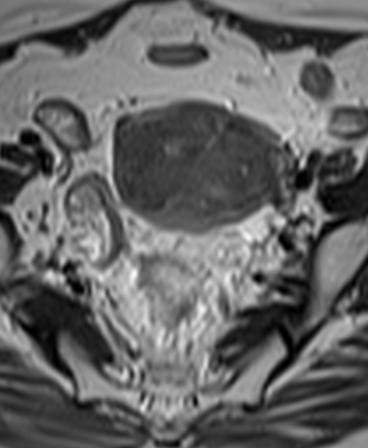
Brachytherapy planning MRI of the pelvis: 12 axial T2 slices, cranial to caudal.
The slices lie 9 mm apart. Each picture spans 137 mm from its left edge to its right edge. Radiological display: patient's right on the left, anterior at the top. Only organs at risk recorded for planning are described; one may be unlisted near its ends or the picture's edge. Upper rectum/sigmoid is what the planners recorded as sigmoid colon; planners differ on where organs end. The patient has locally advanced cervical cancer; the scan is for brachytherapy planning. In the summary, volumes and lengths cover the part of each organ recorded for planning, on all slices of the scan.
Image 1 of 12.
Organs at risk on this slice: the upper rectum/sigmoid. The upper rectum/sigmoid appears as two separate parts on this slice.
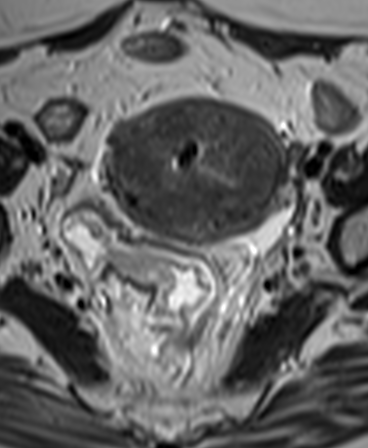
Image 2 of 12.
Organs at risk on this slice: the upper rectum/sigmoid. The upper rectum/sigmoid lies across the midline.
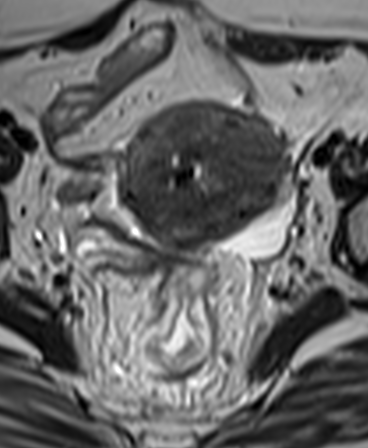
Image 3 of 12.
Organs at risk on this image: the upper rectum/sigmoid. The upper rectum/sigmoid is seen across the midline.
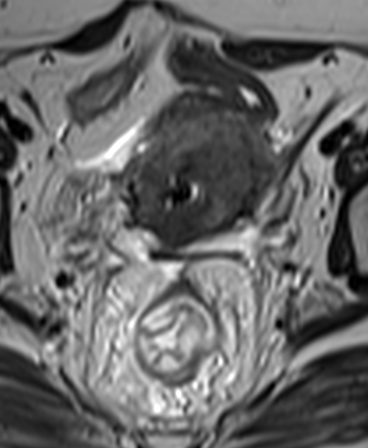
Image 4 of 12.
This slice includes the bladder and the rectum. The bladder is 41 x 33 mm in width and depth on this image.
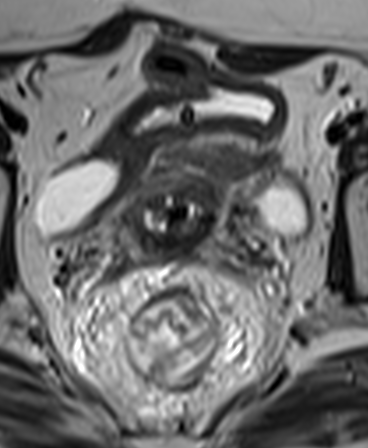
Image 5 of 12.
Organs at risk on this image: the bladder and the rectum. The rectum measures 34 x 39 mm (width x depth). A gap of 37 mm separates the bladder from the rectum on this image.
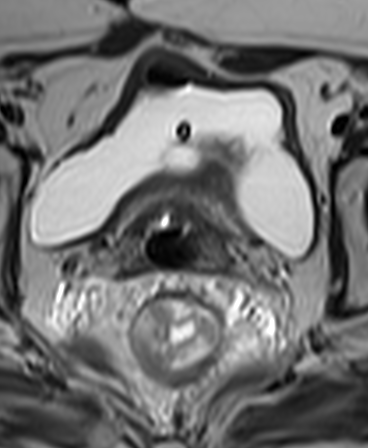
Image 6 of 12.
Organs at risk on this image: the bladder and the rectum. The rectum is 34 x 35 mm in width and depth here. The bladder and the rectum lie 33 mm apart at their closest.
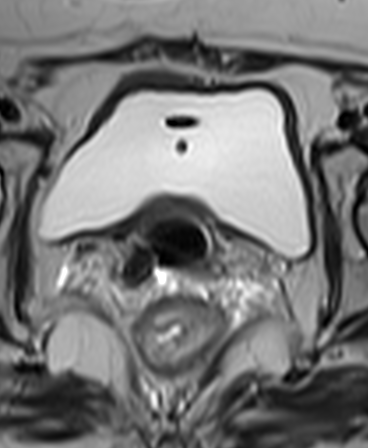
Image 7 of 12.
Organs at risk on this image: the bladder and the rectum. The bladder is 104 x 72 mm in width and depth on this image. The bladder and the rectum lie 26 mm apart at their closest.
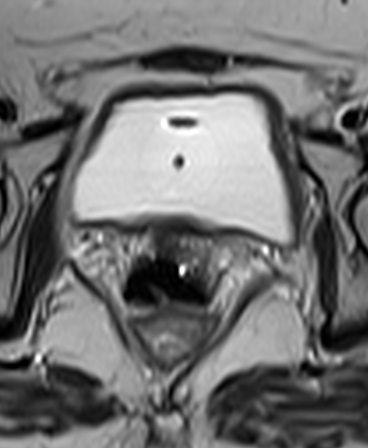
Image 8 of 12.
This slice includes the bladder and the rectum. The rectum is 32 x 20 mm in width and depth here.
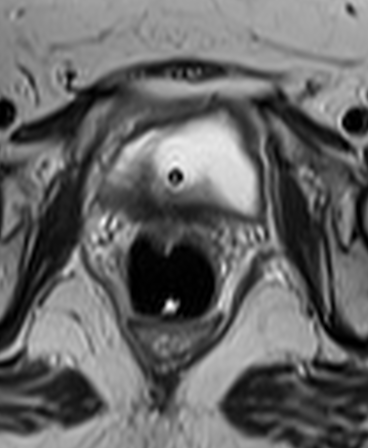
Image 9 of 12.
This slice includes the bladder and the rectum.
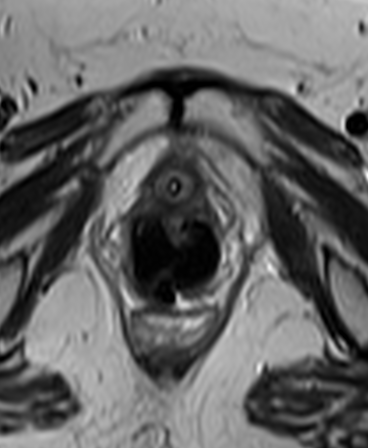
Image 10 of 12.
Organs at risk on this slice: the rectum.
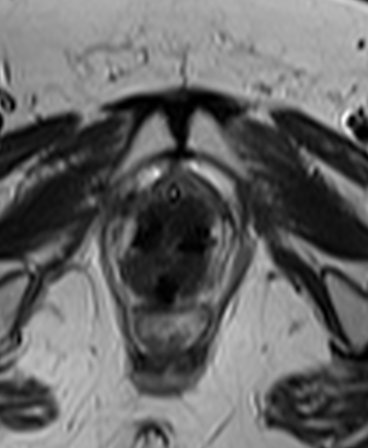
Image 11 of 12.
Organs at risk on this image: the rectum. The rectum measures 30 x 17 mm (width x depth).
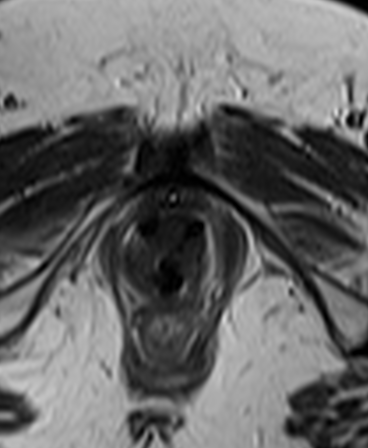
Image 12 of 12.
This slice includes the rectum.
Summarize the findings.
- The bladder takes up about 173 mL and is 5.7 cm tall as recorded.
- Rectum, recorded part: about 46 mL over 7.8 cm.
- The recorded part of the upper rectum/sigmoid is 2.4 cm tall, about 34 mL.
- The rectum is deepest on image 4 (41 mm front to back).